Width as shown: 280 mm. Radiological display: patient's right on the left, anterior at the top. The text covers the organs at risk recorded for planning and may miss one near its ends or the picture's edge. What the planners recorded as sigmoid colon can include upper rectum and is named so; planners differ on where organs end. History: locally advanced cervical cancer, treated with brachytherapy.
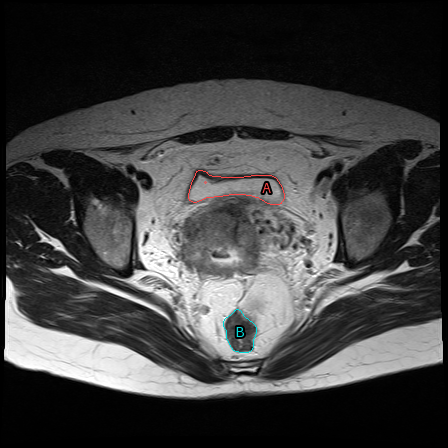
MRI of the female pelvis, axial T2-weighted image, with some structures outlined and lettered.
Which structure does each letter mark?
A: bladder
B: rectum
Level: about 2.5 cm above the center of the femoral heads.